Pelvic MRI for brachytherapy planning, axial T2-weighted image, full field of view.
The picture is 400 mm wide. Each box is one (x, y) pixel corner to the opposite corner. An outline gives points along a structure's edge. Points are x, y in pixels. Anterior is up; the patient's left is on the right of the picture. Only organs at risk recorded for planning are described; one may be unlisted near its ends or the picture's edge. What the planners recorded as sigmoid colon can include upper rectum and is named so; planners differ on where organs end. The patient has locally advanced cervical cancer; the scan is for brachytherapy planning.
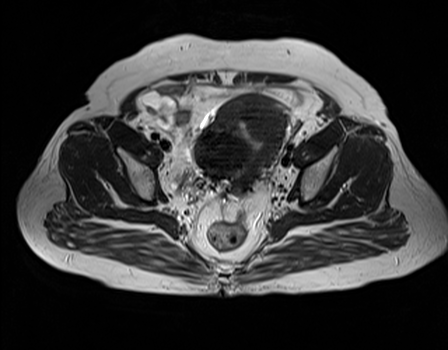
This image is taken about 3 cm cranial to the center of the femoral heads. The rectum measures 36 x 28 mm (width x depth).
The urinary bladder is seen at outline 182,170 186,172 186,175 179,188 177,191 174,191 170,186 170,184 171,181.
Rectum: outline 216,221 240,223 245,230 244,241 240,245 228,251 220,251 217,249 206,238 207,228.